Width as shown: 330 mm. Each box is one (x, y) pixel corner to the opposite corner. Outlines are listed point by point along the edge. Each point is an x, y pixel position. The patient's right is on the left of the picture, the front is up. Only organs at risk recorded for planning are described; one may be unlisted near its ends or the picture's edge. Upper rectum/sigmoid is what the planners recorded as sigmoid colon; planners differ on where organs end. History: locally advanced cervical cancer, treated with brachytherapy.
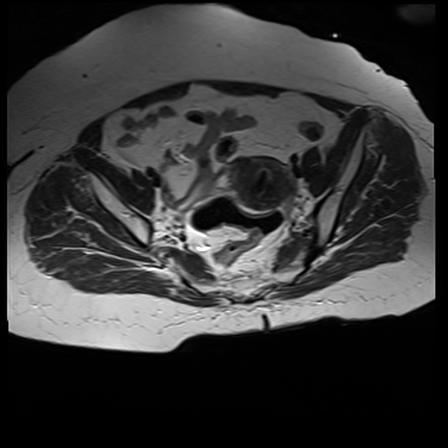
Pelvic MRI for brachytherapy planning, T2-weighted axial section, full field of view.
Level: about 5.5 cm above the center of the femoral heads. The upper rectum/sigmoid colon lies across the midline.
Upper rectum/sigmoid colon: outline 216,196 228,196 235,205 252,214 279,212 283,216 283,221 279,227 241,252 233,262 219,263 213,258 214,252 230,241 244,238 248,233 237,227 217,227 205,231 195,230 195,210.